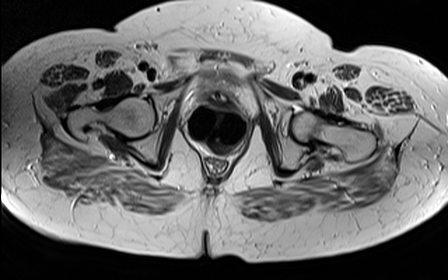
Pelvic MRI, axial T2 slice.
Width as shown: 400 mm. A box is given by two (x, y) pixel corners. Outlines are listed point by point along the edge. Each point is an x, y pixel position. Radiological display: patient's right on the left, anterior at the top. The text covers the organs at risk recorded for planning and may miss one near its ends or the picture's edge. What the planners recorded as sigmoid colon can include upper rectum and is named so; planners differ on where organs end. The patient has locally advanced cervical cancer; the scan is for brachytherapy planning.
The slice passes about 1.5 cm below the center of the femoral heads. The rectum measures 2.1 x 1.4 cm (width x depth).
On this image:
- Rectum: outline (207, 158) (224, 161) (227, 164) (227, 167) (220, 172) (212, 172) (207, 168) (205, 163)